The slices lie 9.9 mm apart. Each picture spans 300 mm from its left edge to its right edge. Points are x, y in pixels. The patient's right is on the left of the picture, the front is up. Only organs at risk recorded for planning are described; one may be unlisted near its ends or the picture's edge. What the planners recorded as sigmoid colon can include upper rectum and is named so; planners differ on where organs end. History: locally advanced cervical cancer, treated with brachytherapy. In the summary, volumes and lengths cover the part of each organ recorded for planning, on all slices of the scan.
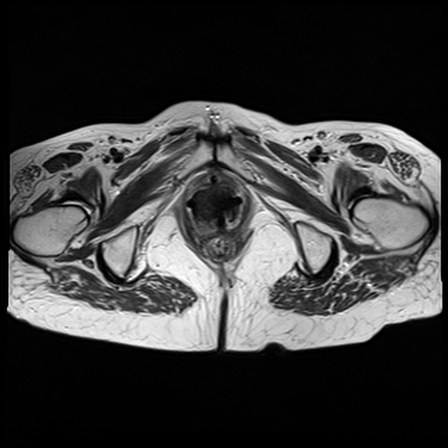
Pelvic MRI: 9 axial T2 slices, caudal to cranial.
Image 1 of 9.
The slice passes about 3.5 cm below the center of the femoral heads. Points: rectum (226, 245).
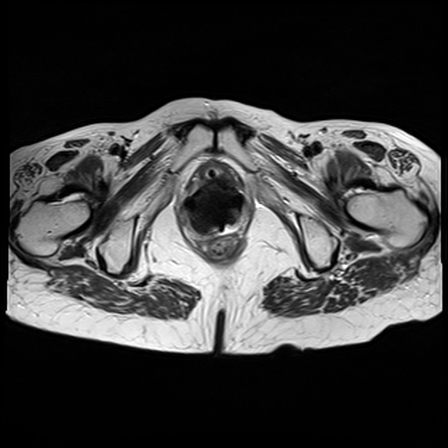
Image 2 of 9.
The slice passes about 2.5 cm below the center of the femoral heads. Points: rectum (220, 247).
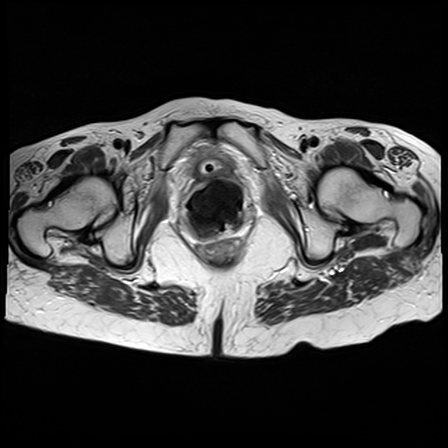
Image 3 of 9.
Level: about 1.5 cm caudal to the center of the femoral heads. Points: bladder (210, 164), rectum (220, 252).
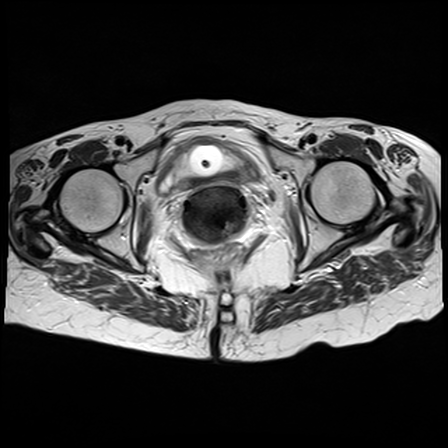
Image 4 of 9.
The slice passes near the center of the femoral heads. Points: bladder (202, 158), rectum (221, 263), right femoral head (91, 199), left femoral head (343, 193).
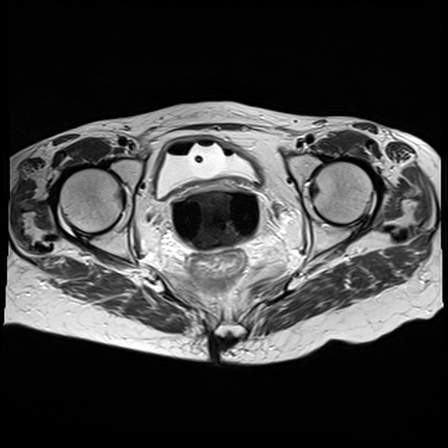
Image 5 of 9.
This image is taken about 0.5 cm above the center of the femoral heads. Points: bladder (189, 158), rectum (217, 273), right femoral head (90, 199), left femoral head (345, 191). The rectum measures 43 x 33 mm (width x depth).
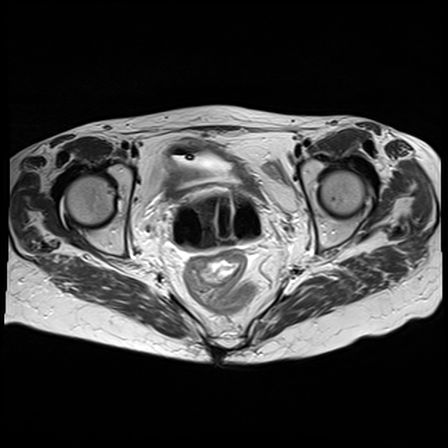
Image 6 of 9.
Level: about 1.5 cm above the center of the femoral heads. Points: bladder (189, 164), rectum (202, 280), right femoral head (90, 200), left femoral head (342, 192). The rectum is 51 x 43 mm in width and depth here.
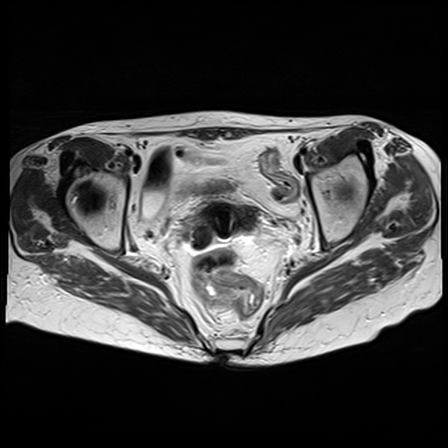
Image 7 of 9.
Level: about 2.5 cm cranial to the center of the femoral heads. Points: bladder (188, 153), rectum (213, 275).
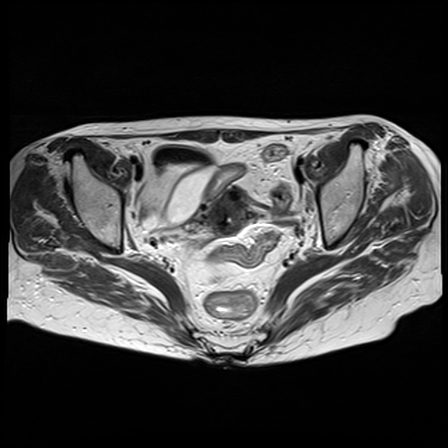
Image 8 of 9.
The slice passes about 3.5 cm above the center of the femoral heads. Points: rectum (238, 305), upper rectum/sigmoid colon (241, 255).
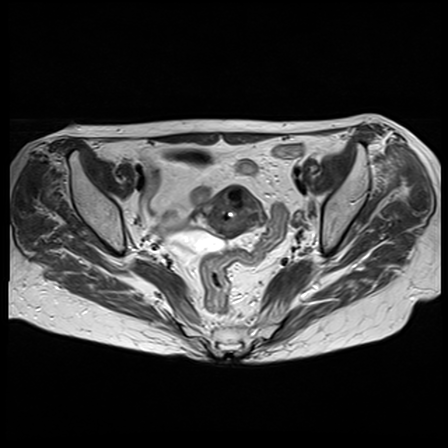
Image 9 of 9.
Level: about 4.5 cm cranial to the center of the femoral heads. Points: upper rectum/sigmoid colon (213, 268). The upper rectum/sigmoid colon lies across the midline.
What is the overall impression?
- The bladder takes up about 63 mL and is 4.6 cm tall as recorded.
- The recorded part of the rectum is 7.9 cm tall, about 60 mL.
- Upper rectum/sigmoid colon, recorded part: about 21 mL over 1.6 cm in height.
- The rectum is deepest on image 7 (47 mm front to back).
- The femoral heads are widest near image 4.